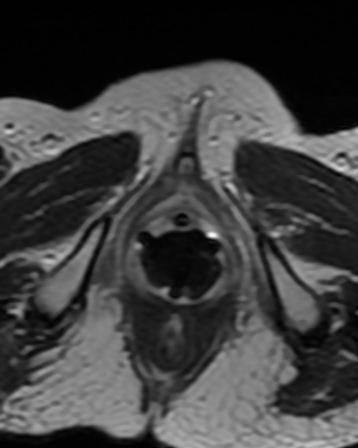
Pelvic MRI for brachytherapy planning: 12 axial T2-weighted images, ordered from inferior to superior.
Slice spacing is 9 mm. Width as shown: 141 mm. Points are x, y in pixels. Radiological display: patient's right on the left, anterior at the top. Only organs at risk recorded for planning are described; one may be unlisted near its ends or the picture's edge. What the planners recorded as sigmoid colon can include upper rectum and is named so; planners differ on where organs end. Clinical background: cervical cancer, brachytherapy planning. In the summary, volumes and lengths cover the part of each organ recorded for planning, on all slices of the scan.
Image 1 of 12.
Points: rectum (174, 339).
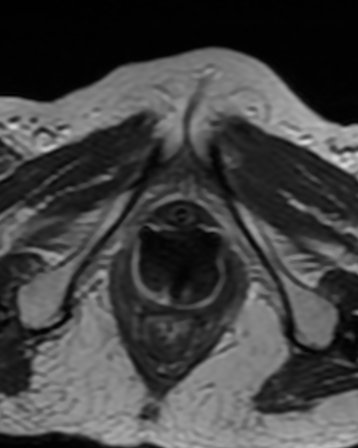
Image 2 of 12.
Points: rectum (171, 338). The rectum is 26 x 21 mm in width and depth here.
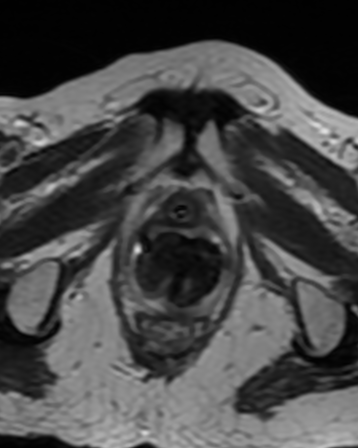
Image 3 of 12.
Points: rectum (164, 336). The rectum measures 31 x 17 mm (width x depth).
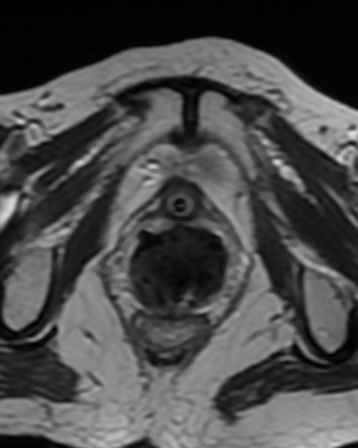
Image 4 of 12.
Points: rectum (168, 332). The rectum measures 29 x 14 mm (width x depth).
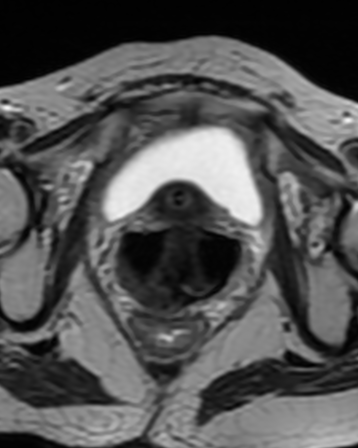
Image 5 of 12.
Points: urinary bladder (220, 164), rectum (166, 338). The urinary bladder measures 66 x 41 mm (width x depth). The urinary bladder and the rectum lie 37 mm apart at their closest.
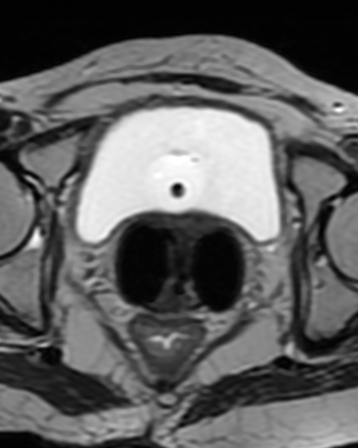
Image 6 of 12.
Points: urinary bladder (155, 155), rectum (166, 341). The urinary bladder and the rectum lie 34 mm apart at their closest.
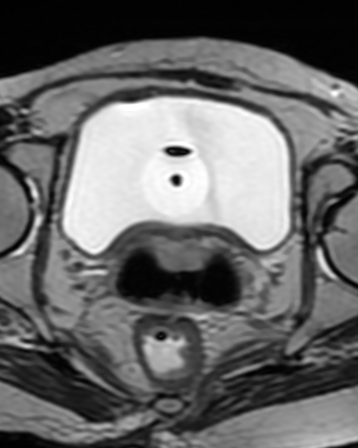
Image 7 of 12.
Points: urinary bladder (201, 156), rectum (185, 355).
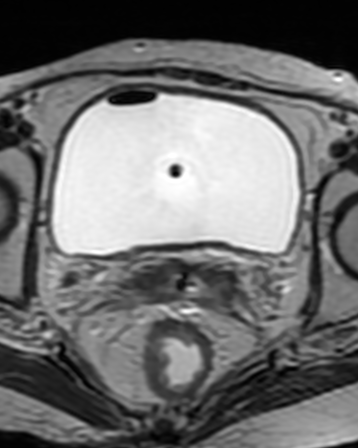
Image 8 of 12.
Points: urinary bladder (217, 168), rectum (179, 355).
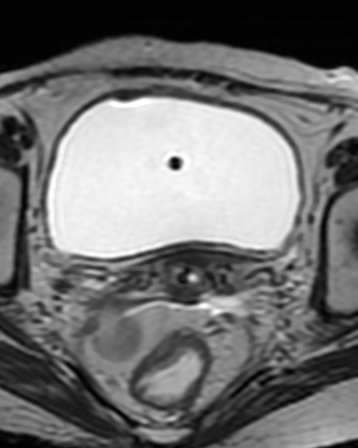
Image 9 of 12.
Points: urinary bladder (136, 172), rectum (171, 378). The urinary bladder measures 102 x 69 mm (width x depth). The rectum is 32 x 34 mm in width and depth here.
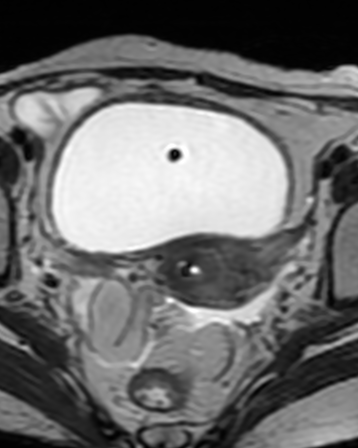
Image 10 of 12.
Points: urinary bladder (142, 169), rectum (164, 390). The urinary bladder is 98 x 65 mm in width and depth on this image. The rectum measures 24 x 18 mm (width x depth).
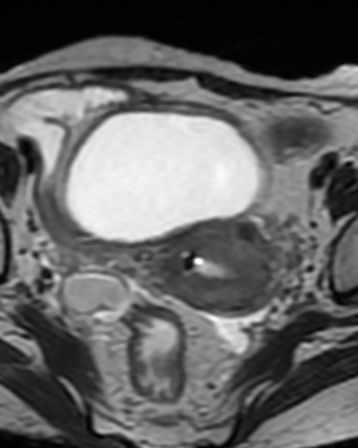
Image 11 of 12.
Points: urinary bladder (136, 172), upper rectum/sigmoid colon (156, 351). The upper rectum/sigmoid colon lies to the patient's right of the midline.
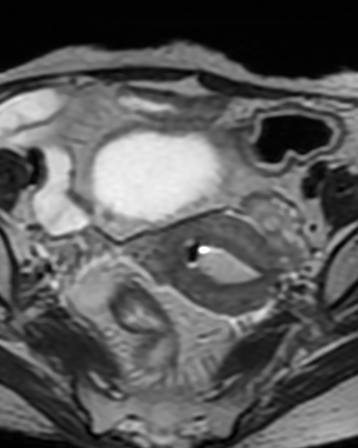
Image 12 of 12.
Points: urinary bladder (140, 172), upper rectum/sigmoid colon (132, 308). The upper rectum/sigmoid colon lies to the patient's right of the midline.
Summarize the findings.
- The urinary bladder takes up about 288 mL and is 7.8 cm tall as recorded.
- The recorded part of the rectum is 9.0 cm tall, about 44 mL.
- The recorded part of the upper rectum/sigmoid colon is 2.4 cm tall, about 14 mL.
- The rectum is deepest on image 9 (34 mm front to back).